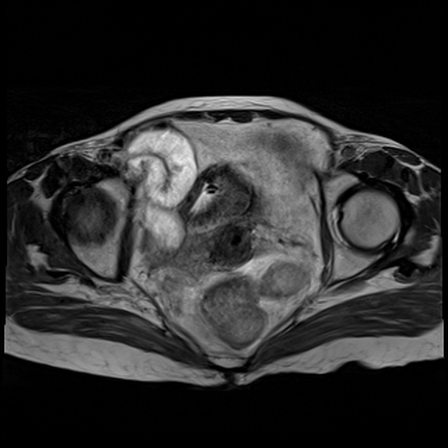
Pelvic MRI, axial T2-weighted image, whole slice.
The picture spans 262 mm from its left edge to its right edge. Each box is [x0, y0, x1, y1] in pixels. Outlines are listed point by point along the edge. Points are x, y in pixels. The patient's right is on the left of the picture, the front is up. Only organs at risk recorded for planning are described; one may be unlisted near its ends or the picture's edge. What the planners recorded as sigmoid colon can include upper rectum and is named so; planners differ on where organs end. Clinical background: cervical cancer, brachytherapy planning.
The slice passes about 1 cm cranial to the center of the femoral heads. The upper rectum/sigmoid is seen across the midline.
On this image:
- Urinary bladder: outline 210,164 228,164 237,178 254,191 256,200 235,217 192,230 184,223 178,205 192,181
- Upper rectum/sigmoid: outline 277,261 304,266 305,280 280,298 259,301 263,324 254,340 223,340 200,315 202,291 226,275 258,276
- Left femoral head: outline 354,192 382,193 392,198 396,205 395,224 391,233 370,247 352,244 343,235 343,207